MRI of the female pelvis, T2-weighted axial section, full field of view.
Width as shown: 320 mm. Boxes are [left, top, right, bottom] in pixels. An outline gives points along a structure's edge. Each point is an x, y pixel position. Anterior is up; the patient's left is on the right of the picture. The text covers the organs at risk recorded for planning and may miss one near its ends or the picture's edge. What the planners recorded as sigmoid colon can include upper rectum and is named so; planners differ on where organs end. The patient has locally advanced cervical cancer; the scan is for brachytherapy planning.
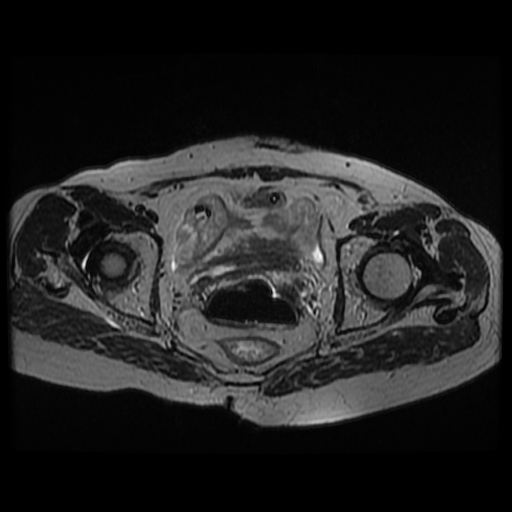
Level: about 1 cm above the center of the femoral heads. This slice includes the urinary bladder, the rectum and both femoral heads. The rectum is 38 x 18 mm in width and depth here. This slice cuts the urinary bladder in two places.
[{"name": "urinary bladder (part 1)", "at": "outline 246,239 275,239 294,245 298,251 297,268 229,273 210,278 195,291 187,285 188,277 208,260"}, {"name": "urinary bladder (part 2)", "at": "outline 263,185 269,186 270,193 273,192 284,193 286,196 285,204 281,207 243,206 241,203 242,196 249,195"}, {"name": "rectum", "at": "outline 223,336 263,338 276,343 278,350 272,358 259,364 241,364 222,350 219,340"}, {"name": "right femoral head", "at": "outline 107,253 118,253 125,261 124,272 116,278 107,277 100,269 100,261"}, {"name": "left femoral head", "at": "outline 379,253 399,254 404,257 409,266 409,286 393,297 372,294 363,279 363,270 367,261"}]